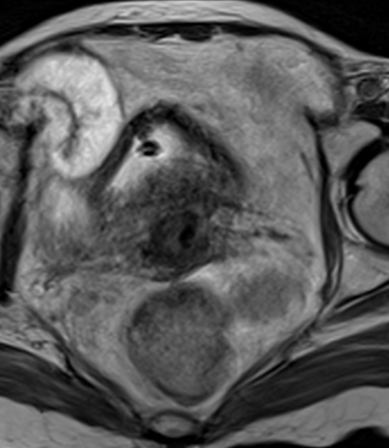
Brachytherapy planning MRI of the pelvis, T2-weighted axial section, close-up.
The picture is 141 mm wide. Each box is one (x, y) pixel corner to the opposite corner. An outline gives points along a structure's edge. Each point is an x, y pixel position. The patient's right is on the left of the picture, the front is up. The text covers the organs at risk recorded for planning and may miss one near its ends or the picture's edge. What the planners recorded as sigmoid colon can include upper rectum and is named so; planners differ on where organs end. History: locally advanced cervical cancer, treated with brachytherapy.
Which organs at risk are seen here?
Organs at risk on this image: the bladder and the rectum.
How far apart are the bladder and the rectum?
The bladder and the rectum lie 30 mm apart at their closest.
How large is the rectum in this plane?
The rectum is 3.8 x 4.3 cm in width and depth here.
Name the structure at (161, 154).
Bladder.
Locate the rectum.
Outline 186,280 208,283 226,305 224,366 197,398 170,393 138,371 125,350 131,310 150,292.